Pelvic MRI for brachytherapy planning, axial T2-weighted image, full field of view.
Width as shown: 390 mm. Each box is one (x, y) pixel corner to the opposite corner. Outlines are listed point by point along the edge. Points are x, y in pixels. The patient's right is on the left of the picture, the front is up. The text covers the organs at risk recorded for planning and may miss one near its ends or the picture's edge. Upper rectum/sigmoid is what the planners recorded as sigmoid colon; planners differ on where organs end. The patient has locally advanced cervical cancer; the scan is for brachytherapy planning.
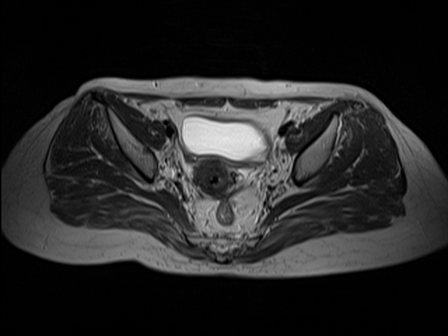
Level: about 4 cm above the center of the femoral heads. Organs at risk on this image: the urinary bladder and the rectum. The rectum is 15 x 23 mm in width and depth here.
On this image:
- Urinary bladder: outline 189,114 252,123 268,140 269,149 261,156 241,160 205,153 195,154 185,144 181,133 184,116
- Rectum: outline 223,199 228,202 228,206 233,210 233,221 230,224 223,224 217,219 217,210